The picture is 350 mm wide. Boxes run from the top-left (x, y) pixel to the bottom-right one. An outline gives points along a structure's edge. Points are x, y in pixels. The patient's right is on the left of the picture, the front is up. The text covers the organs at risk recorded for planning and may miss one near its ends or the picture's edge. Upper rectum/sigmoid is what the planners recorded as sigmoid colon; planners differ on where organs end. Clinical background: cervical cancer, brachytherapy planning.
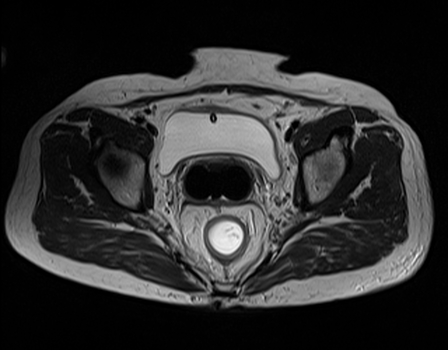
Pelvic MRI for brachytherapy planning, axial T2-weighted image.
This image is taken about 3 cm cranial to the center of the femoral heads. The urinary bladder measures 95 x 57 mm (width x depth). The rectum is 37 x 36 mm in width and depth here.
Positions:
- Urinary bladder: outline 181,105 219,105 226,109 247,112 263,122 276,137 280,174 270,177 252,157 227,156 182,158 167,174 163,174 160,171 160,149 165,139 164,125
- Rectum: outline 220,214 234,216 245,224 245,228 251,234 251,240 235,259 219,259 206,247 206,224 210,219
- Right femoral head: outline 108,154 118,154 129,163 128,172 121,178 114,178 102,171 102,161